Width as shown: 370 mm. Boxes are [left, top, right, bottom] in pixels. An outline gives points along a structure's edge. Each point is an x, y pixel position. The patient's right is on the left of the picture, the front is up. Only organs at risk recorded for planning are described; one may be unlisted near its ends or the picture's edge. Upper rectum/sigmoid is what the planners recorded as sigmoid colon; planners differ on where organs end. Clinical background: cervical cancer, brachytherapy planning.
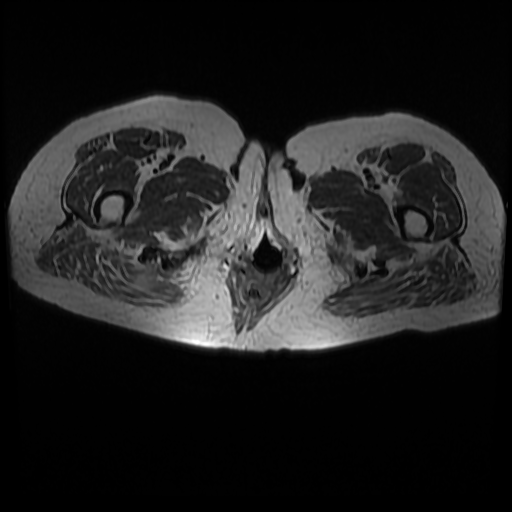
Brachytherapy planning MRI of the pelvis, T2-weighted axial section, whole slice.
Level: about 6 cm below the center of the femoral heads. The rectum is 2.3 x 2.7 cm in width and depth here.
The rectum occupies outline 241,270 247,272 251,277 268,288 269,295 261,304 254,306 244,304 240,294 240,283 238,279 238,273.